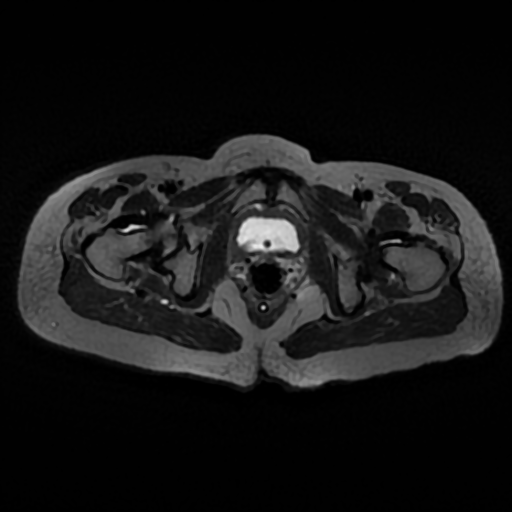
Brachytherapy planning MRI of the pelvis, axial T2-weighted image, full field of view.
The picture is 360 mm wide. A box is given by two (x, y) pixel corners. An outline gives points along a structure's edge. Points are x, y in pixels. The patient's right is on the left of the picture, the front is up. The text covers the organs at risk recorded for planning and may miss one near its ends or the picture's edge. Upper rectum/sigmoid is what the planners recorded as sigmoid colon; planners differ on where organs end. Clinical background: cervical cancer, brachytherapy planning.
This image is taken about 2 cm below the center of the femoral heads. The bladder measures 5.1 x 3.2 cm (width x depth). The rectum measures 2.6 x 1.5 cm (width x depth).
Structures:
- Bladder: outline (255, 210) (276, 210) (295, 219) (304, 233) (300, 249) (294, 254) (281, 254) (237, 248) (233, 240) (234, 228) (239, 219)
- Rectum: outline (280, 292) (283, 293) (284, 298) (270, 312) (260, 312) (253, 308) (252, 304) (248, 298) (249, 295) (251, 294) (253, 294) (259, 298) (268, 298) (276, 296)